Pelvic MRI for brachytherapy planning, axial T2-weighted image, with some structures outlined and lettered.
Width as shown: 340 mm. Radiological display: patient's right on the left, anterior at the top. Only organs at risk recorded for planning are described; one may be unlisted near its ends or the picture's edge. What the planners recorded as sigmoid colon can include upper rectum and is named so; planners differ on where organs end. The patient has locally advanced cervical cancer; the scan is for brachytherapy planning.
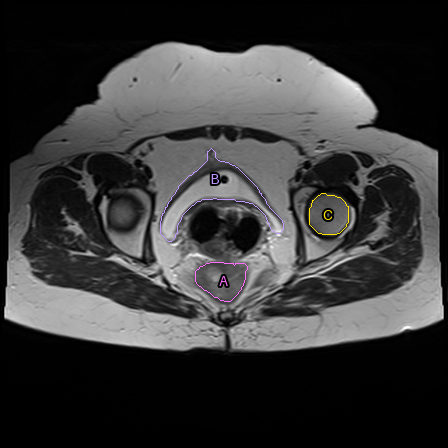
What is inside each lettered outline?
A: rectum
B: urinary bladder
C: left femoral head
The slice passes about 1.5 cm cranial to the center of the femoral heads. A gap of 29 mm separates the urinary bladder from the rectum on this image.